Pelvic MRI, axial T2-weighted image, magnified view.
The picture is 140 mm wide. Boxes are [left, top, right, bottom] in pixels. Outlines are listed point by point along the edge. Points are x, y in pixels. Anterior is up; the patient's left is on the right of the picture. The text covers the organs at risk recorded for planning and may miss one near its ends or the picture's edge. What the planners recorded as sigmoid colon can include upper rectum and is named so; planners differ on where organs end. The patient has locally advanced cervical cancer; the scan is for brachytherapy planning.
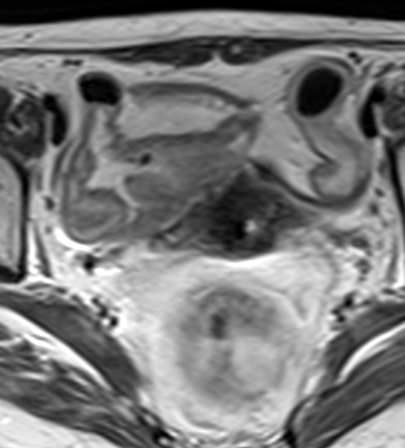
This slice includes the rectum. The rectum measures 43 x 41 mm (width x depth).
The rectum is seen at outline 201,287 246,290 278,308 290,326 278,380 240,404 207,398 171,344 168,323 177,299.